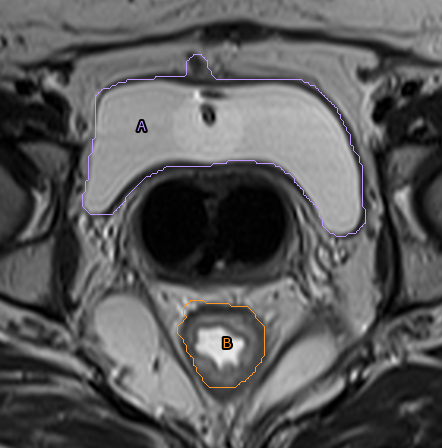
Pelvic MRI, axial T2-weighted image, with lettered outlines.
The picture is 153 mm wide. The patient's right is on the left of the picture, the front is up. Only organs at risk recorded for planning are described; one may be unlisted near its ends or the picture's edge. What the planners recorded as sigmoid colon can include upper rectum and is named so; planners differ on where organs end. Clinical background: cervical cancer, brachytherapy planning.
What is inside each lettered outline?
A: urinary bladder
B: rectum
The urinary bladder measures 9.8 x 6.3 cm (width x depth). The rectum is 3.1 x 3.1 cm in width and depth here.